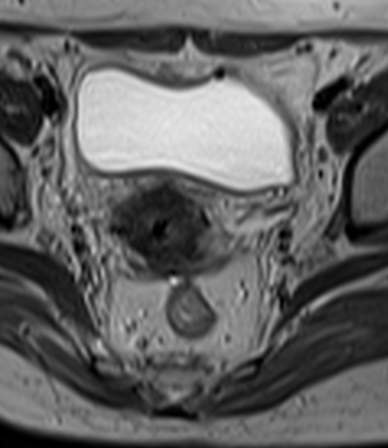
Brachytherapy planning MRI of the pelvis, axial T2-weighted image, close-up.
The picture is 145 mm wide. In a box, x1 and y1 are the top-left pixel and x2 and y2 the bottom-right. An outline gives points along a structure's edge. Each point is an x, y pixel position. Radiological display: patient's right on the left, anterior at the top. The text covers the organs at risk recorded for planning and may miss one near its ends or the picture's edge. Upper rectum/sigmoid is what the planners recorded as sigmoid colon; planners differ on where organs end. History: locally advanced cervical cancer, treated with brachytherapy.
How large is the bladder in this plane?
The urinary bladder is 8.2 x 4.9 cm in width and depth on this image.
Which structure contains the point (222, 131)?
Urinary bladder.
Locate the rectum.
Outline 183,278 190,278 200,288 200,297 213,310 213,320 203,333 177,333 167,323 174,288.
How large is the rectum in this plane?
The rectum is 1.8 x 2.2 cm in width and depth here.
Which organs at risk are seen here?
This slice includes the urinary bladder and the rectum.